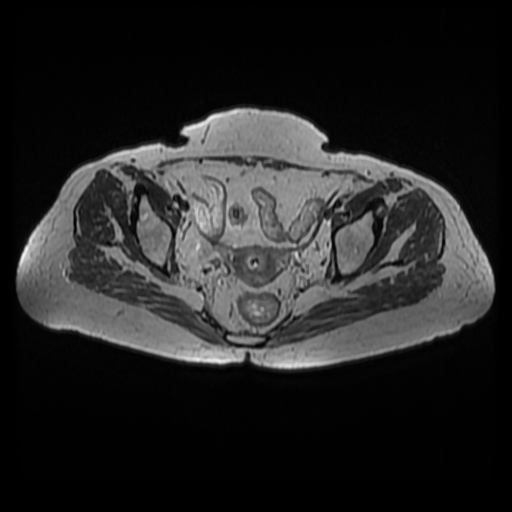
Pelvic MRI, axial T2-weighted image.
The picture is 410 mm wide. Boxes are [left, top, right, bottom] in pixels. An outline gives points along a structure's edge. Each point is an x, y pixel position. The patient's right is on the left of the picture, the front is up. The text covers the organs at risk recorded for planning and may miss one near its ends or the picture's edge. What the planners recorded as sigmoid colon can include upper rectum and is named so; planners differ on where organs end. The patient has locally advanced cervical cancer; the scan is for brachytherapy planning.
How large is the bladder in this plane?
The bladder is 14 x 18 mm in width and depth on this image.
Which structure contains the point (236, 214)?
Bladder.
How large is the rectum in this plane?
The rectum measures 34 x 26 mm (width x depth).
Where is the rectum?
Outline 262,293 270,293 275,295 280,302 280,309 278,313 268,322 264,324 254,324 242,317 239,311 239,299 244,294 252,294 258,296.
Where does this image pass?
Level: about 2.5 cm above the center of the femoral heads.